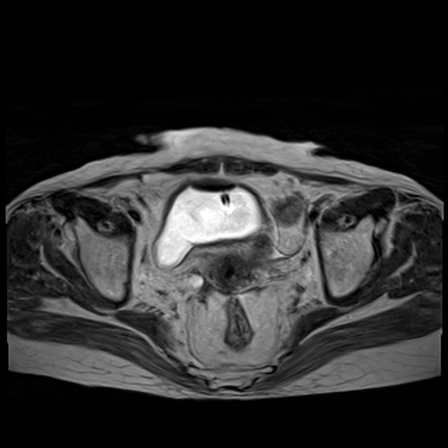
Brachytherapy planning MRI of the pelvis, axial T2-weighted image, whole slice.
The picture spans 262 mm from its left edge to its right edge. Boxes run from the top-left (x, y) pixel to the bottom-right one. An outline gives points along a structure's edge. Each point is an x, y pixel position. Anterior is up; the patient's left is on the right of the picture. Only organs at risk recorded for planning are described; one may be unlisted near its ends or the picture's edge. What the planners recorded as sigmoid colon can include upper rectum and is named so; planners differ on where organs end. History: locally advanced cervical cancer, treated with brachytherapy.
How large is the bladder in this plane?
The urinary bladder measures 65 x 54 mm (width x depth).
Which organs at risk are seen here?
Organs at risk on this image: the urinary bladder and the rectum.
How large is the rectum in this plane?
The rectum measures 16 x 30 mm (width x depth).
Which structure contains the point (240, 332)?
Rectum.
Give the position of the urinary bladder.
Outline 186,178 216,179 252,189 262,203 262,224 258,231 240,240 193,245 177,265 158,269 153,263 153,241 163,223 163,209 167,198.